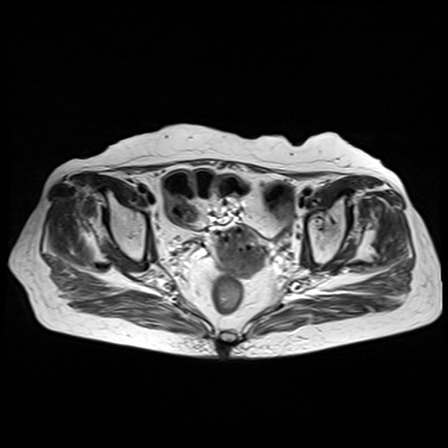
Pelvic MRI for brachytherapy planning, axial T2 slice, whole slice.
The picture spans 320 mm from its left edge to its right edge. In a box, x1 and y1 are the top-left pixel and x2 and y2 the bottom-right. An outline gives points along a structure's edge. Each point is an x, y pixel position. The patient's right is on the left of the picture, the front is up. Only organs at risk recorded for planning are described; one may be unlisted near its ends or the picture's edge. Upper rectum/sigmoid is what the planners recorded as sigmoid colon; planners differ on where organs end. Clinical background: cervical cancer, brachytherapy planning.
This image is taken about 2 cm cranial to the center of the femoral heads. This slice includes the rectum. The rectum measures 21 x 28 mm (width x depth).
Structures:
- Rectum: box x1=214 y1=276 x2=243 y2=314